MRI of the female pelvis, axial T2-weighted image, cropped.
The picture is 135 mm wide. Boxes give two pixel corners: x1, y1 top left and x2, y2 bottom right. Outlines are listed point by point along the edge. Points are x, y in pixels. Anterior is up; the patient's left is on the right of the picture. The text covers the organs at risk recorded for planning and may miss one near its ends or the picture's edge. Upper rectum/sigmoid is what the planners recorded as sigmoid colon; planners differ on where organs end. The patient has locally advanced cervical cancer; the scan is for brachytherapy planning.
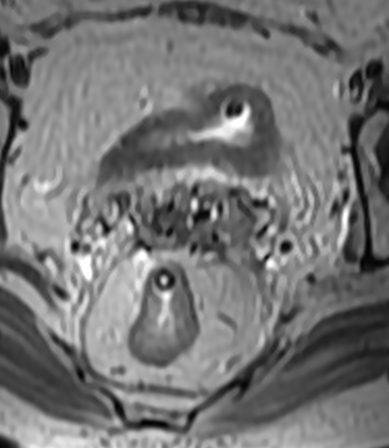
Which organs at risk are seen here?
Organs at risk on this slice: the urinary bladder and the rectum.
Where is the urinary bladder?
Outline 221,86 248,86 269,96 273,125 279,134 277,161 269,173 252,175 209,163 169,163 127,171 105,186 96,184 94,173 109,150 142,119 161,109 200,113 211,92.
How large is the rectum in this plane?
The rectum is 25 x 36 mm in width and depth here.
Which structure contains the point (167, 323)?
Rectum.
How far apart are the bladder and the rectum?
The urinary bladder and the rectum lie 33 mm apart at their closest.